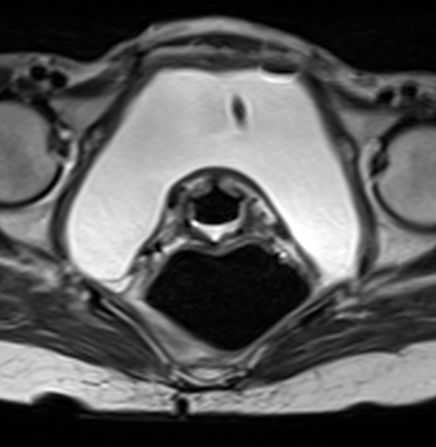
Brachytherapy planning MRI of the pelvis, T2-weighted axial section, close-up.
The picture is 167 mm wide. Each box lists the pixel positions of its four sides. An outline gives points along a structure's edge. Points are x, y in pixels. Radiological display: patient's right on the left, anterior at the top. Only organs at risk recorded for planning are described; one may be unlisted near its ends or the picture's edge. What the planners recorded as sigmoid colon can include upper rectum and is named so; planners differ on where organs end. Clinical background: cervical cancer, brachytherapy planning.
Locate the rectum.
Box left=144, top=242, right=309, bottom=352.
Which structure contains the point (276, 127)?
Bladder.
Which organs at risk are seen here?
Organs at risk on this slice: the bladder and the rectum.
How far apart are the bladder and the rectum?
A gap of 2 mm separates the bladder from the rectum on this image.
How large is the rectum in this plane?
The rectum measures 64 x 43 mm (width x depth).